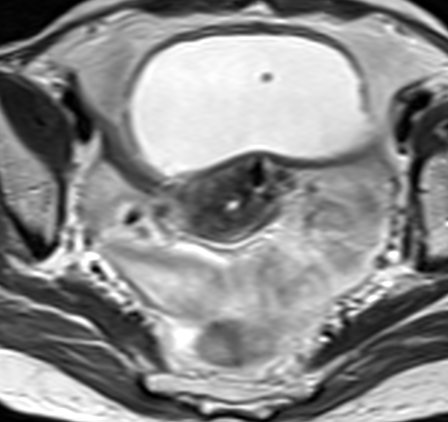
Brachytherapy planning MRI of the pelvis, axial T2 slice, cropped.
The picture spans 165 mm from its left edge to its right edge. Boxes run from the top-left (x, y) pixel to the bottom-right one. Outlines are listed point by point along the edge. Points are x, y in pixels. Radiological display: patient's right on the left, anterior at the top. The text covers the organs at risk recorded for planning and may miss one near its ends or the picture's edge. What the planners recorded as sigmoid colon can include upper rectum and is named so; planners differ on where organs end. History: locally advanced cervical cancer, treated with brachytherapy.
Organs at risk on this slice: the urinary bladder and the upper rectum/sigmoid colon. The urinary bladder is 91 x 59 mm in width and depth on this image. The upper rectum/sigmoid colon is seen across the midline. The upper rectum/sigmoid colon comes within 7 mm of the urinary bladder.
On this image:
- Urinary bladder: outline 247,23 308,29 345,46 370,93 367,143 331,160 247,149 208,171 180,180 160,177 141,160 127,129 132,65 157,37 180,29
- Upper rectum/sigmoid colon: outline 339,177 392,180 403,191 403,222 392,258 367,289 264,328 238,364 211,361 202,350 202,322 157,306 102,255 102,233 118,222 118,208 127,199 135,199 155,230 171,241 241,252 252,250 320,183